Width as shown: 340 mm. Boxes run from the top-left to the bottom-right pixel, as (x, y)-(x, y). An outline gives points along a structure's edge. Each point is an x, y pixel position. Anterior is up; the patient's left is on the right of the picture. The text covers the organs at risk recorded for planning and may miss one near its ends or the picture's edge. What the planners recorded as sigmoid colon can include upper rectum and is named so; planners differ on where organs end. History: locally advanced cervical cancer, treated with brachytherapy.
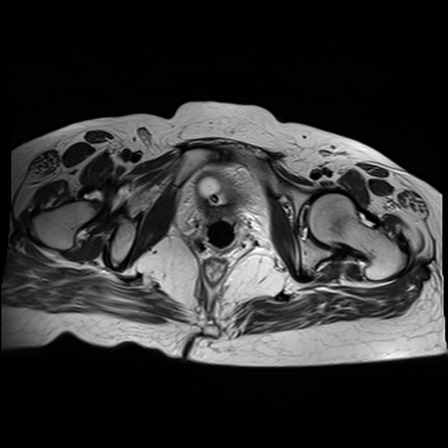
MRI of the female pelvis, axial T2 slice.
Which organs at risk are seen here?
Organs at risk on this slice: the urinary bladder and the rectum.
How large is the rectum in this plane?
The rectum measures 17 x 21 mm (width x depth).
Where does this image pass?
The slice passes about 2.5 cm below the center of the femoral heads.
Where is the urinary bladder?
Box (197, 172)-(234, 198).
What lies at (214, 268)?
Rectum.